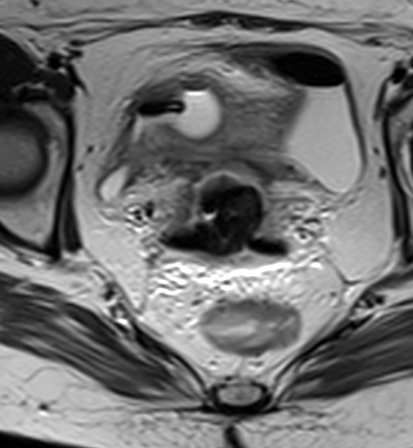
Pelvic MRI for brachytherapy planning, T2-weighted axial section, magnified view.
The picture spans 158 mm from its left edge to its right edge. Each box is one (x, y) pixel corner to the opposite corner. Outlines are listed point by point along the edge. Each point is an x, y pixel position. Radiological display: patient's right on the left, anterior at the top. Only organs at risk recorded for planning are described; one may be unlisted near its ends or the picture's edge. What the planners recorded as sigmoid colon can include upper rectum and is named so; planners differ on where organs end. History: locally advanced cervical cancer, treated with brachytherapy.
Organs at risk on this slice: the urinary bladder and the rectum. The urinary bladder is 103 x 63 mm in width and depth on this image. The rectum measures 38 x 23 mm (width x depth). The urinary bladder and the rectum lie 44 mm apart at their closest.
Urinary bladder: outline 212,40 312,43 343,62 362,140 362,168 343,190 232,168 157,187 134,201 101,201 95,195 123,134 129,104 143,87 176,68 257,98 287,93 282,81 254,73 243,62 212,56 207,51.
The rectum is seen at outline 226,293 245,304 290,304 298,315 298,334 282,348 265,351 223,351 212,345 201,334 201,318.